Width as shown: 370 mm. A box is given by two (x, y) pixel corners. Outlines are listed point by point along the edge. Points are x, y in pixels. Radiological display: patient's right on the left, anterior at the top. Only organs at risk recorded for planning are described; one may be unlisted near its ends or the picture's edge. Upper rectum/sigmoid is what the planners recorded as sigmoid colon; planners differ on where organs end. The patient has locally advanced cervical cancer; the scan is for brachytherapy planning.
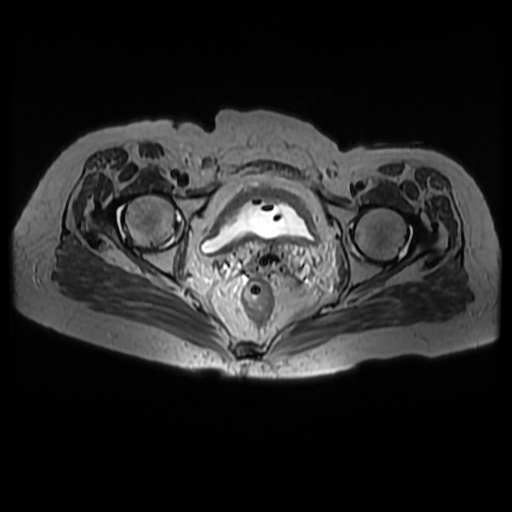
Brachytherapy planning MRI of the pelvis, T2-weighted axial section, whole slice.
Level: near the center of the femoral heads. Organs at risk on this slice: the bladder, the rectum and both femoral heads. The bladder is 87 x 52 mm in width and depth on this image. The rectum measures 22 x 35 mm (width x depth). A gap of 26 mm separates the bladder from the rectum on this image.
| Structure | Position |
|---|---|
| bladder | outline (250, 184) (263, 184) (298, 196) (312, 212) (318, 241) (302, 243) (254, 237) (215, 255) (202, 253) (199, 244) (223, 207) (236, 192) |
| rectum | outline (252, 278) (263, 280) (272, 293) (270, 314) (266, 321) (260, 325) (246, 313) (242, 306) (242, 293) |
| right femoral head | outline (144, 195) (157, 197) (171, 204) (174, 208) (174, 217) (173, 232) (170, 236) (153, 245) (141, 247) (129, 233) (125, 213) (135, 198) |
| left femoral head | outline (376, 209) (397, 214) (406, 227) (401, 248) (389, 260) (376, 259) (364, 253) (355, 242) (359, 218) |